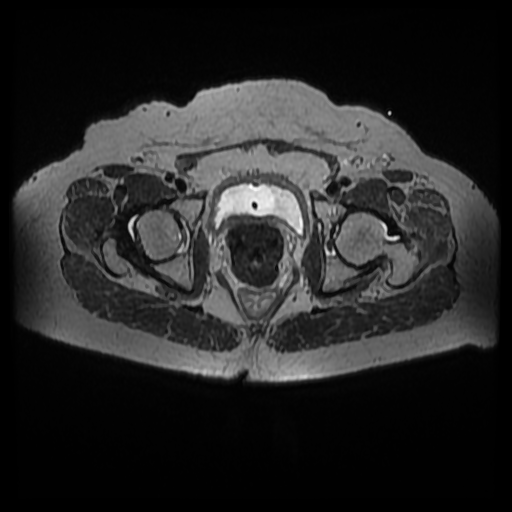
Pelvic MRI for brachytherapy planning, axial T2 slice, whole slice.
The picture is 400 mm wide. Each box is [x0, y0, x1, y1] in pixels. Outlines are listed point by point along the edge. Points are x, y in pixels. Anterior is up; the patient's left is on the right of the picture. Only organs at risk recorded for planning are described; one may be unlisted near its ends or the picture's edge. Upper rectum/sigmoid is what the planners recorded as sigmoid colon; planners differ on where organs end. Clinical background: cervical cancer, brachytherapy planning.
Level: near the center of the femoral heads. The rectum is 32 x 23 mm in width and depth here.
On this image:
- Urinary bladder: box [209, 173, 306, 236]
- Rectum: box [238, 288, 278, 317]
- Right femoral head: box [137, 211, 180, 259]